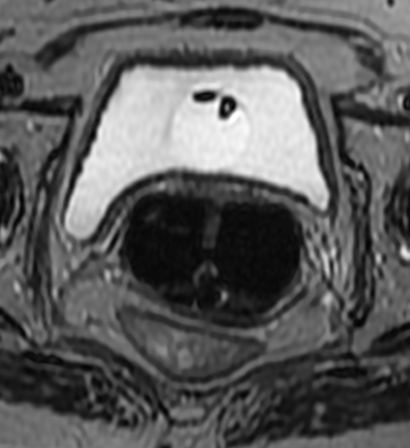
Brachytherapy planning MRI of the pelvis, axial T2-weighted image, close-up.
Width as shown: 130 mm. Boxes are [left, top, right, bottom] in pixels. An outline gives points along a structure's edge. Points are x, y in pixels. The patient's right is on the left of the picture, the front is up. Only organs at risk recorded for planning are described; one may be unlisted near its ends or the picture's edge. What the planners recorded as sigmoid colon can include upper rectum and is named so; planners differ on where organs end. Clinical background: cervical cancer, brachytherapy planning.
The rectum is 4.6 x 2.4 cm in width and depth here. A gap of 24 mm separates the urinary bladder from the rectum on this image.
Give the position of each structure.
The urinary bladder occupies box [63, 51, 335, 238].
Rectum: box [116, 304, 260, 378].